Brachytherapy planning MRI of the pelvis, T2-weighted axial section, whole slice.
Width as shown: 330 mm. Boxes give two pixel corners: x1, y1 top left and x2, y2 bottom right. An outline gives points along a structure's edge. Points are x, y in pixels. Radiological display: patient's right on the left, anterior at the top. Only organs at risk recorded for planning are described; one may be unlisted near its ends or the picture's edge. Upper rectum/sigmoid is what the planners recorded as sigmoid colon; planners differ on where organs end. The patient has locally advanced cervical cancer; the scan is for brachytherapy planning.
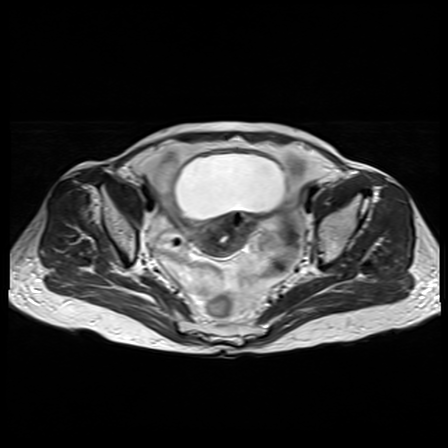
Level: about 3.5 cm cranial to the center of the femoral heads. The upper rectum/sigmoid lies across the midline. The upper rectum/sigmoid comes within 2 mm of the bladder.
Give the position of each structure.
The bladder is seen at outline 209,149 256,149 273,154 284,165 289,178 283,205 270,213 240,209 220,213 205,221 185,220 175,203 175,178 191,158.
The upper rectum/sigmoid occupies outline 287,210 298,213 303,221 303,241 296,258 280,275 242,294 224,318 214,317 205,298 153,255 156,238 165,231 175,231 186,251 199,261 219,265 235,262 254,255 259,249 266,223.